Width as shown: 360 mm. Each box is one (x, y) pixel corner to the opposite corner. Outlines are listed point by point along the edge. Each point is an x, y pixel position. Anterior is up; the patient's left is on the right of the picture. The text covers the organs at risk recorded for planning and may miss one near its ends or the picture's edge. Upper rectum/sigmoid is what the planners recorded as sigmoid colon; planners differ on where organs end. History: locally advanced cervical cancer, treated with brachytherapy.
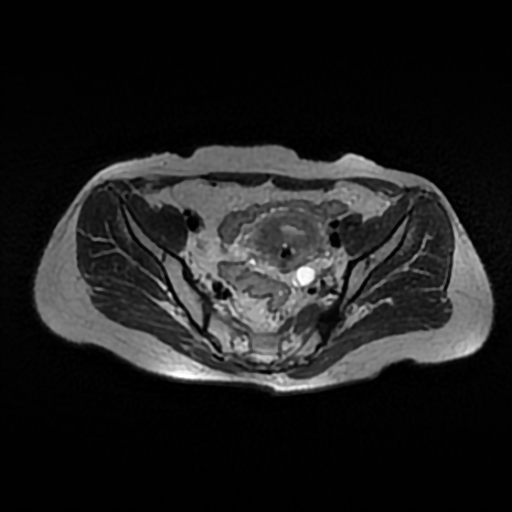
MRI of the female pelvis, axial T2 slice, full field of view.
The slice passes about 5.5 cm cranial to the center of the femoral heads. This slice includes the upper rectum/sigmoid. The upper rectum/sigmoid is seen across the midline.
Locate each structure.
The upper rectum/sigmoid lies at outline 220,260 242,262 280,279 289,288 288,298 279,309 270,310 268,297 251,297 222,279 217,271.